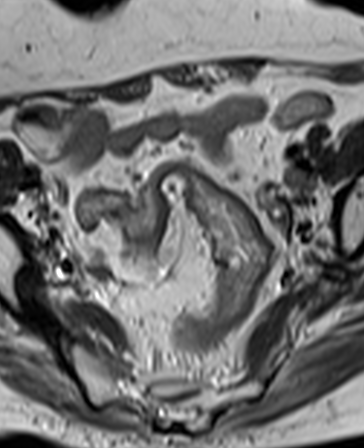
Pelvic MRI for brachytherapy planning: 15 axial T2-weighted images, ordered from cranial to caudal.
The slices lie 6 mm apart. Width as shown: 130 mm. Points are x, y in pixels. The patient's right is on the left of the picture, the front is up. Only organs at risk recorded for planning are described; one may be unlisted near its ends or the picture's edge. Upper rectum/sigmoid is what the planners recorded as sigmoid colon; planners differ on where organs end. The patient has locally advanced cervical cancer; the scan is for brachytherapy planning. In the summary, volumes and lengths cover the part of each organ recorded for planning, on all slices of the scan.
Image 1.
Points: upper rectum/sigmoid colon (241, 250). The upper rectum/sigmoid colon is seen to the patient's left of the midline.
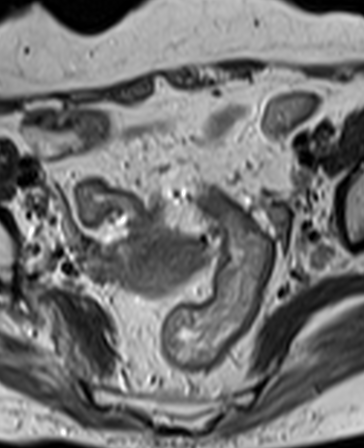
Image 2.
Points: upper rectum/sigmoid colon (204, 331).
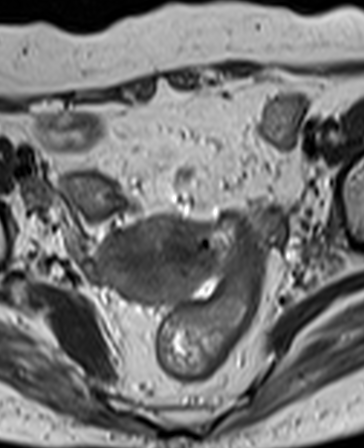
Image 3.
Points: upper rectum/sigmoid colon (192, 342).
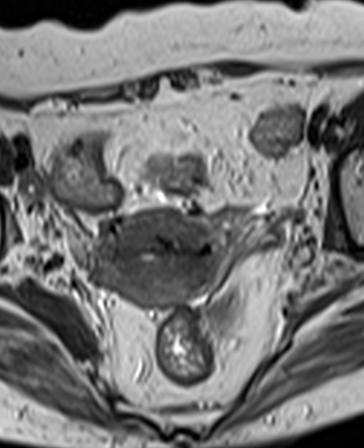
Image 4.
Points: rectum (183, 354).
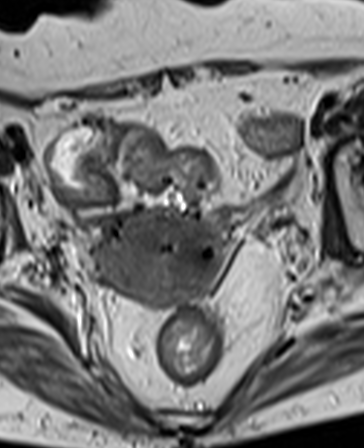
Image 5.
Points: rectum (189, 345).
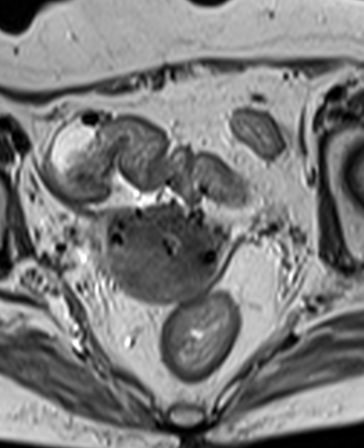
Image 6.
Points: rectum (195, 340).
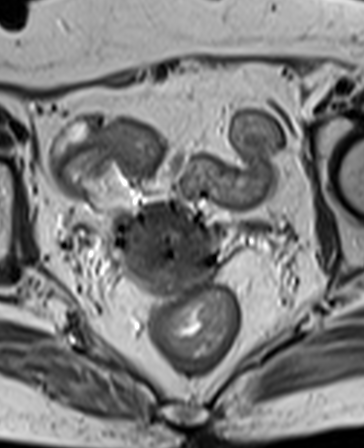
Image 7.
Points: bladder (85, 166), rectum (195, 334). The rectum measures 32 x 32 mm (width x depth). The bladder and the rectum lie 52 mm apart at their closest.
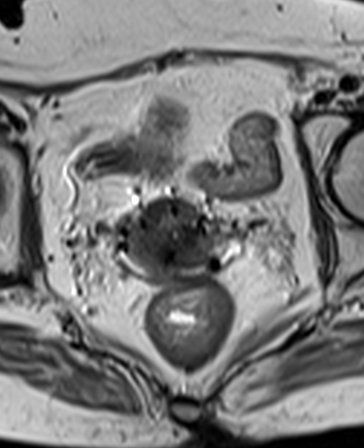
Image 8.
Points: bladder (157, 149), rectum (186, 325).
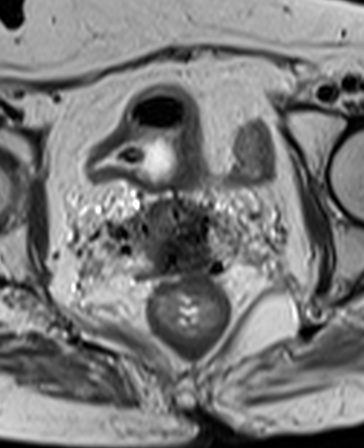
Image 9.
Points: bladder (157, 140), rectum (186, 319). The bladder measures 43 x 36 mm (width x depth). The bladder and the rectum lie 36 mm apart at their closest.
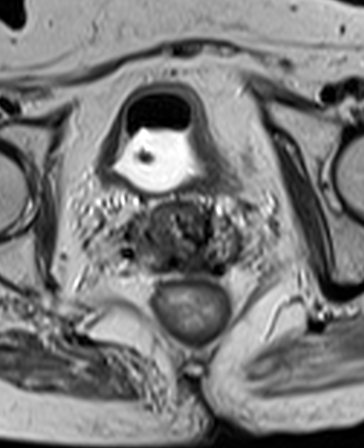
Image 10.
Points: bladder (157, 140), rectum (192, 311). The rectum measures 26 x 23 mm (width x depth).
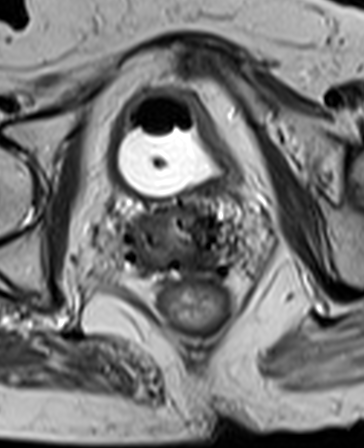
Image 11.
Points: bladder (163, 143), rectum (192, 305). The bladder measures 47 x 41 mm (width x depth).
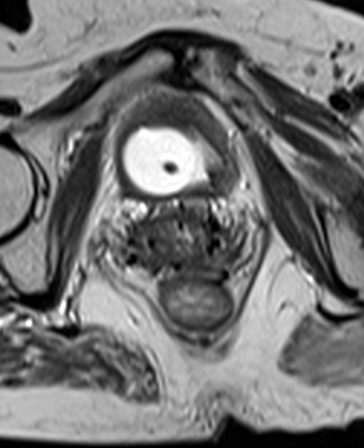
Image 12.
Points: bladder (166, 146), rectum (195, 302). The bladder measures 43 x 35 mm (width x depth). The rectum measures 25 x 18 mm (width x depth).
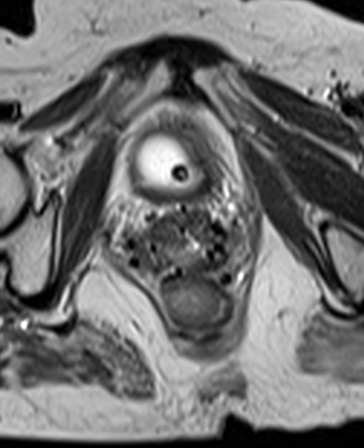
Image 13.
Points: bladder (175, 160), rectum (198, 302). The rectum is 23 x 20 mm in width and depth here.
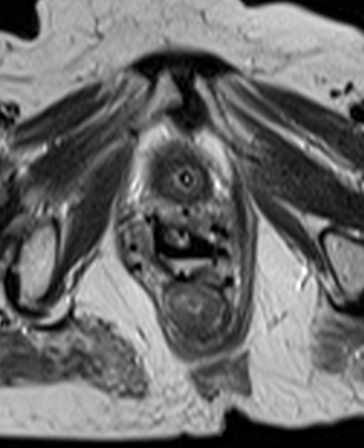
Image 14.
Points: rectum (195, 305). The rectum is 22 x 23 mm in width and depth here.
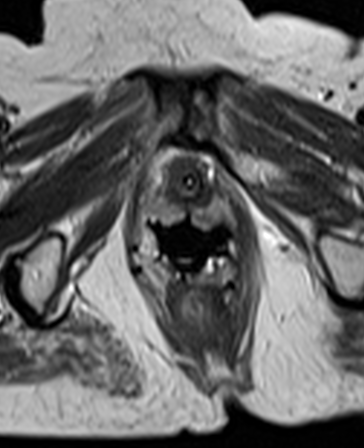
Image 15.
Points: rectum (198, 305). The rectum measures 18 x 18 mm (width x depth).
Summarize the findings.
Bladder, as recorded: about 42 mL, 4.2 cm tall. Rectum, recorded part: about 35 mL over 7.2 cm. The recorded part of the upper rectum/sigmoid colon is 2.1 cm tall, about 26 mL. The rectum is deepest on image 6 (33 mm front to back).